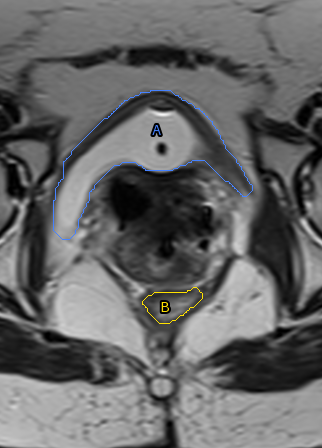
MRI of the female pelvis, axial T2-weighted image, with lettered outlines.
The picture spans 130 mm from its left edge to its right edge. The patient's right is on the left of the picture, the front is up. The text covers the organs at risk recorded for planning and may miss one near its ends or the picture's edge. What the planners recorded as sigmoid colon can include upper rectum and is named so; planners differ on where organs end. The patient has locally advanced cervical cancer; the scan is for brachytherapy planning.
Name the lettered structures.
A: bladder
B: rectum
The bladder measures 8.1 x 6.1 cm (width x depth). The bladder and the rectum lie 39 mm apart at their closest.